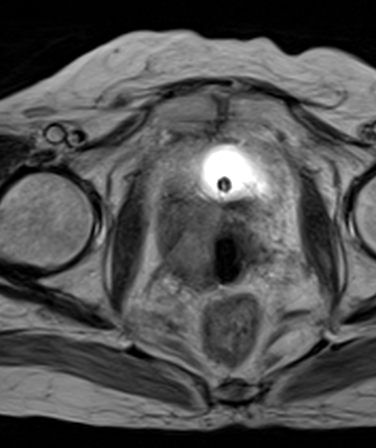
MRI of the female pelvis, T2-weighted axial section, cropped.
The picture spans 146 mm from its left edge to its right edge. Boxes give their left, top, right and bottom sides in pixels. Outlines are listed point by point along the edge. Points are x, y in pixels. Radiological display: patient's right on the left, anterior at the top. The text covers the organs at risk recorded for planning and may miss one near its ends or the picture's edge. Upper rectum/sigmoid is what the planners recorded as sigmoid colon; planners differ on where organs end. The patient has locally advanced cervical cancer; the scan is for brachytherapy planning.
This slice includes the bladder and the rectum. The bladder is 36 x 23 mm in width and depth on this image. A gap of 37 mm separates the bladder from the rectum on this image.
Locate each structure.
The bladder occupies outline (218, 142) (235, 142) (256, 155) (267, 170) (267, 186) (254, 195) (235, 199) (186, 193) (178, 182) (182, 165) (195, 148).
The rectum occupies outline (224, 294) (252, 296) (260, 313) (256, 324) (256, 341) (250, 353) (233, 366) (218, 364) (201, 349) (201, 326) (205, 319) (205, 309) (212, 300).